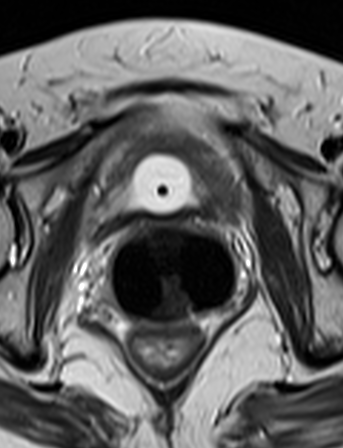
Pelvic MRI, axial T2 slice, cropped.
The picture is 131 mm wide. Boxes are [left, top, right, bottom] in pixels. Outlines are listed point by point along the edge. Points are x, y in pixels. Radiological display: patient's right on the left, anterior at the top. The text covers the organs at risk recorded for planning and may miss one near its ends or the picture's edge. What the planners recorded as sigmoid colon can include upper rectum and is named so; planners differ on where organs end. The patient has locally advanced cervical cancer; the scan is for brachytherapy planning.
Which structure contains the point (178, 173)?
Bladder.
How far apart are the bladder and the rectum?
The bladder and the rectum lie 40 mm apart at their closest.
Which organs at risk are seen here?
This slice includes the bladder and the rectum.
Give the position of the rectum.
Outline 141,330 196,330 201,344 173,376 156,376 133,347.
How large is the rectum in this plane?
The rectum measures 2.7 x 1.9 cm (width x depth).